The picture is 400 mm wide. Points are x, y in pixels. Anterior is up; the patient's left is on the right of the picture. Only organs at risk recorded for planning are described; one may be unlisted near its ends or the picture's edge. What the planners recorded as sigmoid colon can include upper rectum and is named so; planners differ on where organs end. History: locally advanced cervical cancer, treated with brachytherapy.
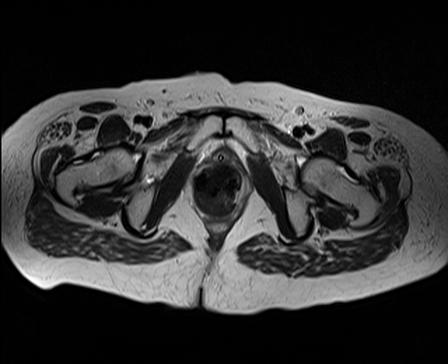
MRI of the female pelvis, T2-weighted axial section, whole slice.
The slice passes about 2 cm caudal to the center of the femoral heads. This slice includes the rectum. The rectum measures 2.1 x 1.1 cm (width x depth).
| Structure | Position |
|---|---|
| rectum | (220, 227) |